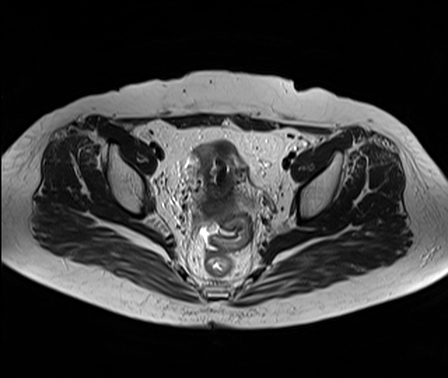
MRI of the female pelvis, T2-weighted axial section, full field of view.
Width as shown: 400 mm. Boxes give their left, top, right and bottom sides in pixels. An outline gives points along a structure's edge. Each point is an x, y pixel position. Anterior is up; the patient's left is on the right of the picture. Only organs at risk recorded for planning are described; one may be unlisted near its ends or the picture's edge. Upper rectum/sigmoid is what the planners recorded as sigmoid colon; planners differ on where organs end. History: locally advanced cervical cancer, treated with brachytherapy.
Level: about 4 cm cranial to the center of the femoral heads. The upper rectum/sigmoid colon is seen across the midline.
Positions:
- Upper rectum/sigmoid colon: outline (237, 213) (245, 213) (251, 219) (252, 237) (244, 245) (227, 254) (230, 268) (223, 275) (210, 275) (205, 265) (205, 256) (210, 251) (219, 249) (210, 238) (214, 234) (230, 237) (240, 223) (237, 221) (228, 227) (226, 221)